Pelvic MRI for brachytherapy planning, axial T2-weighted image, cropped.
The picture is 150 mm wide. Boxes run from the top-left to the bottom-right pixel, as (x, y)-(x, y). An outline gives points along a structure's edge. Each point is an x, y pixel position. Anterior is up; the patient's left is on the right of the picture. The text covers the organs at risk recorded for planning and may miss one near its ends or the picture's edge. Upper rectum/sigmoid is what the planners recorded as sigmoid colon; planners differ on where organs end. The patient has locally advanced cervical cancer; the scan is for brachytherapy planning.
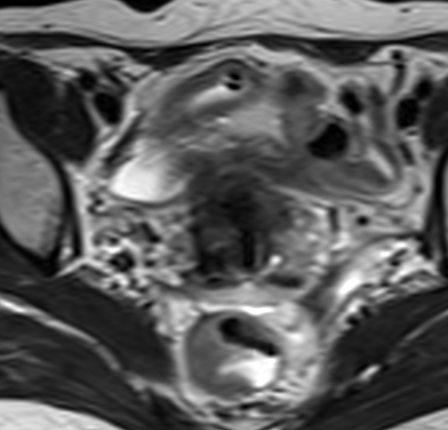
The rectum is 32 x 26 mm in width and depth here.
Structures:
- Bladder: outline (227, 60) (236, 60) (251, 69) (257, 75) (257, 84) (242, 100) (211, 106) (183, 122) (171, 134) (165, 134) (162, 118) (171, 94) (183, 81) (211, 72)
- Rectum: box (192, 312)-(286, 388)